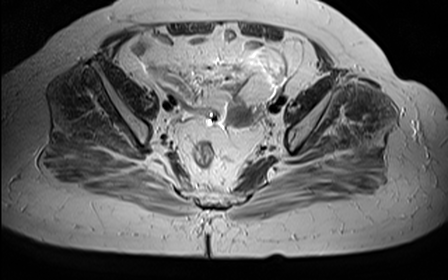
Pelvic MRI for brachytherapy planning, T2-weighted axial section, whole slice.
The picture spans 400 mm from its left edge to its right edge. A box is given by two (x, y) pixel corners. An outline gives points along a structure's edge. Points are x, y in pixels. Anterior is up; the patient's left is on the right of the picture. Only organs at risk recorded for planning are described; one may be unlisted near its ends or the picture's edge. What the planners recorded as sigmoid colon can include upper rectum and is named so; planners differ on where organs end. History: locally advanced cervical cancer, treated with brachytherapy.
Level: about 4 cm above the center of the femoral heads. Organs at risk on this slice: the rectum. The rectum is 1.6 x 2.2 cm in width and depth here.
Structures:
- Rectum: box (195, 143)-(212, 167)